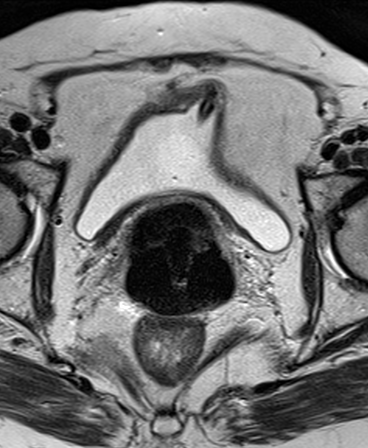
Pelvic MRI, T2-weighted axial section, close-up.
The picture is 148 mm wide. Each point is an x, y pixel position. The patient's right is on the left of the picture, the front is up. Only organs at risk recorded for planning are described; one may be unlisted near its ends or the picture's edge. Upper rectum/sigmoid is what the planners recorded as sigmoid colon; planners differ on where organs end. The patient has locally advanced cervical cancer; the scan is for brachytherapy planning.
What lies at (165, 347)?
Rectum.
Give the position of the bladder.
(178, 131).
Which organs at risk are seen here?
Organs at risk on this image: the bladder and the rectum.
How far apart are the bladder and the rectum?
The bladder and the rectum lie 38 mm apart at their closest.
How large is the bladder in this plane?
The bladder is 8.8 x 7.1 cm in width and depth on this image.